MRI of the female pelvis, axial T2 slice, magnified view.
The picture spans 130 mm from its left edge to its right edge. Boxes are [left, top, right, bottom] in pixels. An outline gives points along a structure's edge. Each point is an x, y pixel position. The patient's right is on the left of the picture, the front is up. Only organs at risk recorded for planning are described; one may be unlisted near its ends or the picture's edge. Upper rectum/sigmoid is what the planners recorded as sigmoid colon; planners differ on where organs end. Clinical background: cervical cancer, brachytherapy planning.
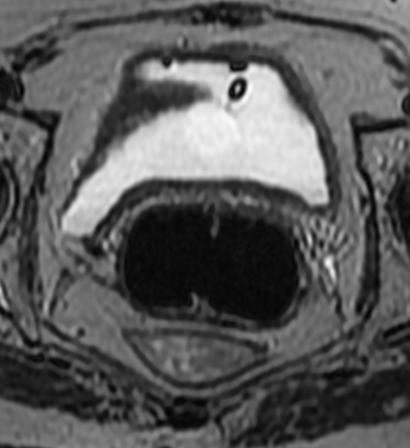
The urinary bladder is 90 x 63 mm in width and depth on this image.
The urinary bladder is seen at box [59, 43, 342, 242].
Rectum: box [124, 326, 265, 386].